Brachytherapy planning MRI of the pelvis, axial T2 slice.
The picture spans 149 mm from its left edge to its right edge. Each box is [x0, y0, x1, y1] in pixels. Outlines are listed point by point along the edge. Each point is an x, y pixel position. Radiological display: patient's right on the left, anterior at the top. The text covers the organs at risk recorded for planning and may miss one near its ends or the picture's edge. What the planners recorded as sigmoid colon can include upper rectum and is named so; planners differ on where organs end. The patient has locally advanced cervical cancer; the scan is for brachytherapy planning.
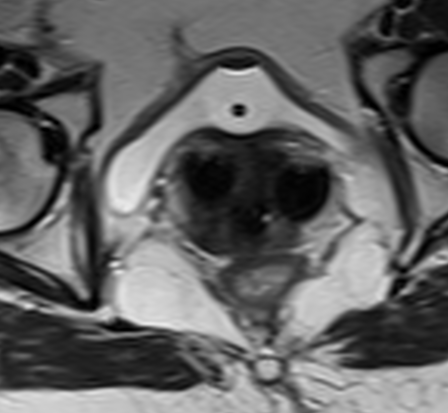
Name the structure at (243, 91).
Urinary bladder.
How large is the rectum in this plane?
The rectum measures 27 x 16 mm (width x depth).
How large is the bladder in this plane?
The urinary bladder measures 87 x 61 mm (width x depth).
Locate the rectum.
Outline 290,256 299,259 302,271 299,277 274,299 256,302 243,296 240,290 228,287 225,280 228,271 246,262 256,259 287,259.
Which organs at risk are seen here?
Organs at risk on this slice: the urinary bladder and the rectum.